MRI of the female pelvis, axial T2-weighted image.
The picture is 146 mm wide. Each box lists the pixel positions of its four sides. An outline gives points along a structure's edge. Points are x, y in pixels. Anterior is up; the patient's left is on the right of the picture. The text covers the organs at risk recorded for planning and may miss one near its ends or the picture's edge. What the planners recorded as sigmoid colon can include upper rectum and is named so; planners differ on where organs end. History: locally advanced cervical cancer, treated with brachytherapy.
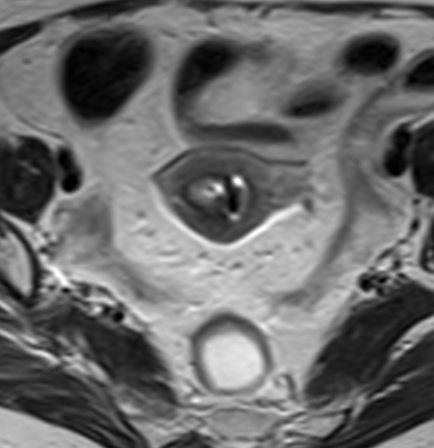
This slice includes the rectum. The rectum is 26 x 28 mm in width and depth here.
The rectum is seen at box left=194, top=310, right=269, bottom=392.